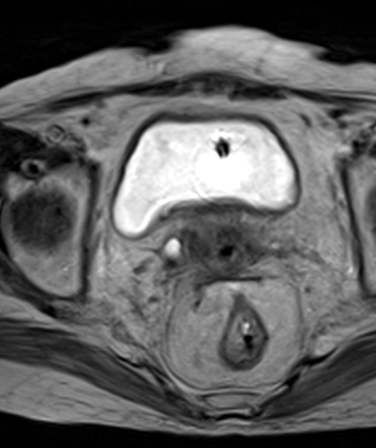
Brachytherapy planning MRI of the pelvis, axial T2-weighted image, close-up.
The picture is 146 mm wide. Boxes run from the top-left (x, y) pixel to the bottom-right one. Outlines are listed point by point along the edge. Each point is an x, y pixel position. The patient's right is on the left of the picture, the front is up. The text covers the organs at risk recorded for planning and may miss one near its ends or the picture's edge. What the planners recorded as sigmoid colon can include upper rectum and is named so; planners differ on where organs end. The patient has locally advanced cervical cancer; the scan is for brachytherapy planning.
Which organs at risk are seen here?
This slice includes the urinary bladder, the rectum and the right femoral head.
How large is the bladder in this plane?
The urinary bladder is 7.3 x 5.0 cm in width and depth on this image.
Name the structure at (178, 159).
Urinary bladder.
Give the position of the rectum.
Outline 239,298 248,300 260,313 267,330 267,345 256,364 250,368 229,366 220,357 220,343 231,322 231,307.
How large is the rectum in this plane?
The rectum measures 1.9 x 2.8 cm (width x depth).
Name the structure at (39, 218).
Right femoral head.